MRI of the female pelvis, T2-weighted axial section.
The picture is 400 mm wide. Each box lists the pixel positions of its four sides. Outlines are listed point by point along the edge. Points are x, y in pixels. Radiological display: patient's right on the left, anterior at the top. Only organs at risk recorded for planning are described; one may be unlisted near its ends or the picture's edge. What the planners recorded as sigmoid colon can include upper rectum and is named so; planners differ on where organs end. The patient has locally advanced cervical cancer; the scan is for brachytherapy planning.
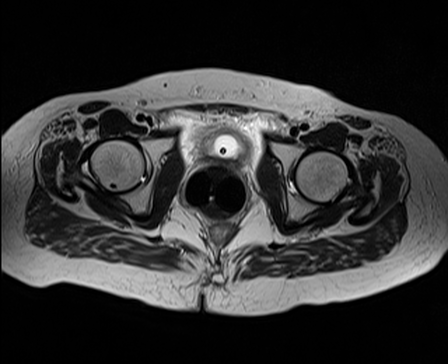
This image is taken near the center of the femoral heads. Organs at risk on this image: the bladder, the rectum and both femoral heads. The bladder measures 4.9 x 3.0 cm (width x depth). The rectum measures 2.1 x 2.0 cm (width x depth). In this plane the right femoral head is 5.0 cm across and the left 4.7 cm.
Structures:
- Bladder: box left=196, top=125, right=250, bottom=157
- Rectum: box left=209, top=223, right=231, bottom=244
- Right femoral head: box left=91, top=140, right=145, bottom=191
- Left femoral head: box left=297, top=153, right=348, bottom=201